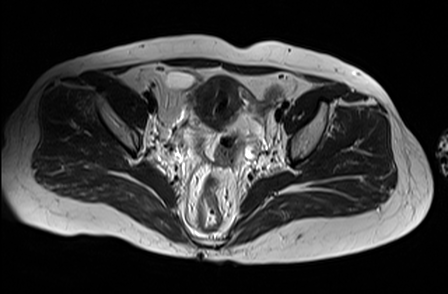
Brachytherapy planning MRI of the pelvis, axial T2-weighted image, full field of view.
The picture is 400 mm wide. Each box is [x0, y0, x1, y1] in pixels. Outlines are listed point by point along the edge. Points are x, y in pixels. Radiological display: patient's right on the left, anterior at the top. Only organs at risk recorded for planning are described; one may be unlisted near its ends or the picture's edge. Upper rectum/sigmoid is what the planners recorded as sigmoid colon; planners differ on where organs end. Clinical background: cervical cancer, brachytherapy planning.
Level: about 4 cm cranial to the center of the femoral heads. This slice includes the urinary bladder and the upper rectum/sigmoid colon.
The urinary bladder is seen at box [167, 70, 196, 89].
The upper rectum/sigmoid colon lies at box [185, 167, 226, 233].